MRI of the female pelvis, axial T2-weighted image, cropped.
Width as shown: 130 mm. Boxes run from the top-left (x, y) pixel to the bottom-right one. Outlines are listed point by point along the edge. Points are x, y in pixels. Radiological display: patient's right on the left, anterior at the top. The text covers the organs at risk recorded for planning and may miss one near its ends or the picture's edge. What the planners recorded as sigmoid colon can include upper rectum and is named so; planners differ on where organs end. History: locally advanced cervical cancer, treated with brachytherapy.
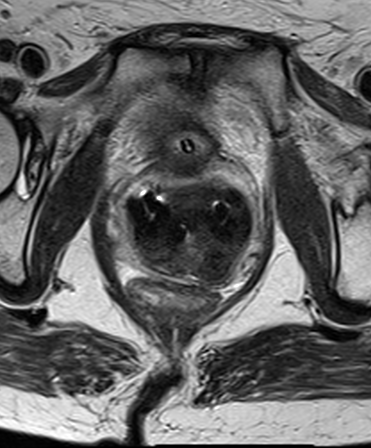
Organs at risk on this image: the rectum. The rectum measures 3.2 x 1.2 cm (width x depth).
[{"name": "rectum", "at": "outline 134,279 157,286 182,286 213,293 218,302 204,311 168,311 140,304 129,295 129,284"}]